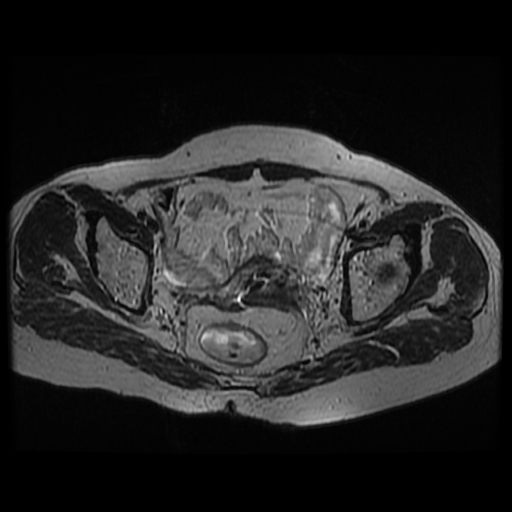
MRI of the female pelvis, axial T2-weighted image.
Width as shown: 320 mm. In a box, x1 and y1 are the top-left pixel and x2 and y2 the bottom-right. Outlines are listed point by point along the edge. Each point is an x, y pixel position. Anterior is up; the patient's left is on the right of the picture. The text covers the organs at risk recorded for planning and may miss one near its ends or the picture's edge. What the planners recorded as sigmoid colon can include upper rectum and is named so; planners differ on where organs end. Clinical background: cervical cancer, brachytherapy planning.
Level: about 2 cm above the center of the femoral heads. This slice includes the rectum. The rectum is 42 x 27 mm in width and depth here.
The rectum is seen at outline 230,323 250,328 264,340 266,353 260,360 247,365 231,364 202,349 200,335 204,329 211,324.